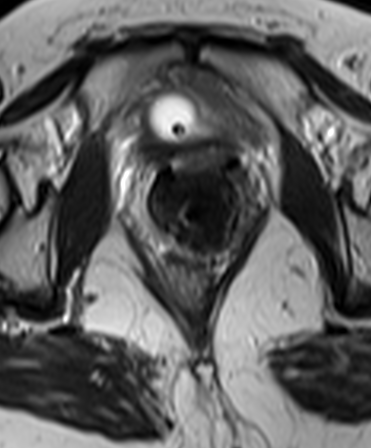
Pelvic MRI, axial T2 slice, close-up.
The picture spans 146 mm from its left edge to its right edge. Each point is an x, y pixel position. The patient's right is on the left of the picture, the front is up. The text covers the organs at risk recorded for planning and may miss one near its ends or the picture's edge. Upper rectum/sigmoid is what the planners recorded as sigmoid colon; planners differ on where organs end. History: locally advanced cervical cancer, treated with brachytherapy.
The urinary bladder measures 36 x 35 mm (width x depth). The rectum measures 20 x 22 mm (width x depth).
The urinary bladder is seen at (179, 109).
Rectum: (189, 281).